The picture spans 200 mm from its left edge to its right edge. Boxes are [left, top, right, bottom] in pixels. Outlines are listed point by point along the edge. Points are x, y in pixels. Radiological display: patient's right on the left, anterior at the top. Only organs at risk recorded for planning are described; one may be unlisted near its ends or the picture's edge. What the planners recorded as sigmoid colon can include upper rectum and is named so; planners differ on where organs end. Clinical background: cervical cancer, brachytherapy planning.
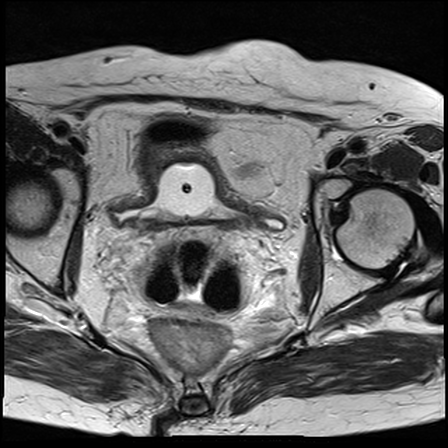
MRI of the female pelvis, T2-weighted axial section, full field of view.
The slice passes near the widest part of the femoral heads. The bladder is 81 x 52 mm in width and depth on this image. The rectum is 39 x 26 mm in width and depth here. The bladder and the rectum lie 39 mm apart at their closest.
On this image:
- Bladder: box [106, 112, 286, 229]
- Rectum: box [146, 315, 231, 373]
- Right femoral head: box [3, 182, 49, 230]
- Left femoral head: box [339, 190, 412, 268]